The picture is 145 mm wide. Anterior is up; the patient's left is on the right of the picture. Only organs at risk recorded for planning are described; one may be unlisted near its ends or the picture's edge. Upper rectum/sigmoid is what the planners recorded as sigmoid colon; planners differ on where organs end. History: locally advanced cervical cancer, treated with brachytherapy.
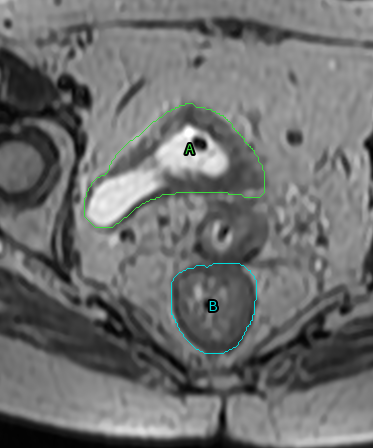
MRI of the female pelvis, T2-weighted axial section, with lettered outlines.
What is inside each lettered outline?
A: urinary bladder
B: rectum
The urinary bladder is 70 x 49 mm in width and depth on this image. The urinary bladder and the rectum lie 26 mm apart at their closest.